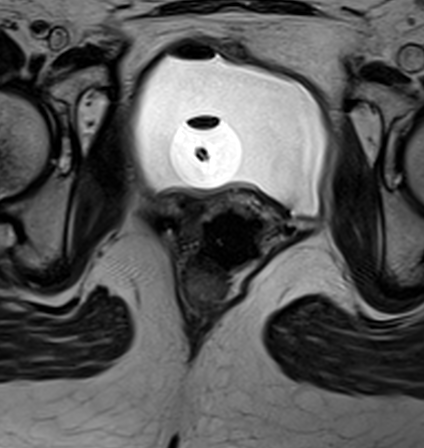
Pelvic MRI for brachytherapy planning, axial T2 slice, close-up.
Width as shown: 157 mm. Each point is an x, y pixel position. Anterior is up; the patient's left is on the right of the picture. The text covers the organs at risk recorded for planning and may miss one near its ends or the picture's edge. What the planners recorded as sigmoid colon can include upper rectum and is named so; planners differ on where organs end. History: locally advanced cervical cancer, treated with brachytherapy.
Organs at risk on this image: the urinary bladder. The urinary bladder is 74 x 68 mm in width and depth on this image.
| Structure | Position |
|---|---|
| urinary bladder | (204, 115) |